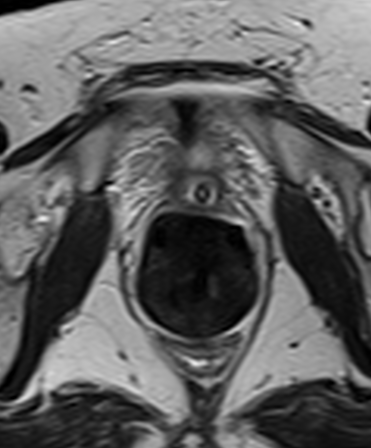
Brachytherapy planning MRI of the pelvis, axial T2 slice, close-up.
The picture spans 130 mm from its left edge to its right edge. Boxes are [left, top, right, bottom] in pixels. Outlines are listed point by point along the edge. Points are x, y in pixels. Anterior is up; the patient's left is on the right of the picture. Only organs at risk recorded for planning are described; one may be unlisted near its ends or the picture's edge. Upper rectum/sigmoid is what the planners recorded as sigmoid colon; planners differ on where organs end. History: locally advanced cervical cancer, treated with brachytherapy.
Organs at risk on this slice: the bladder and the rectum.
Positions:
- Bladder: outline 195,135 204,135 217,148 217,164 210,170 179,170 170,160 170,154
- Rectum: outline 160,335 173,345 217,345 235,335 239,342 214,373 195,373 157,338